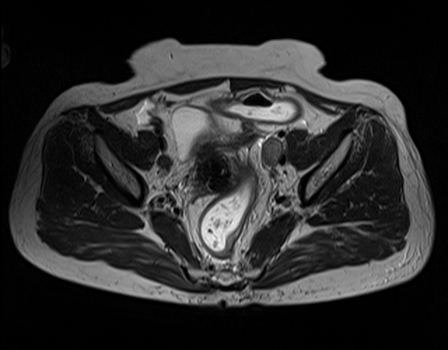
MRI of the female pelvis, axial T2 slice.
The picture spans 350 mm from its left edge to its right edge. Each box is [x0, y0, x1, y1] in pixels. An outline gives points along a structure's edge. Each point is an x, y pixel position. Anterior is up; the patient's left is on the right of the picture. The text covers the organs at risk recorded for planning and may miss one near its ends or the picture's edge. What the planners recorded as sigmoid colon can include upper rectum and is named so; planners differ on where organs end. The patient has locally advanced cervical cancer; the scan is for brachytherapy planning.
This image is taken about 5 cm cranial to the center of the femoral heads. Organs at risk on this image: the urinary bladder and the upper rectum/sigmoid. The upper rectum/sigmoid lies across the midline.
On this image:
- Urinary bladder: outline 181,105 189,105 203,109 212,119 210,130 198,142 195,150 184,160 181,160 175,154 172,139 172,116
- Upper rectum/sigmoid: outline 252,174 256,174 259,179 255,184 255,196 251,207 244,217 242,230 237,241 228,251 224,252 213,254 206,251 198,238 198,227 203,213 216,200 228,193 242,179 248,178